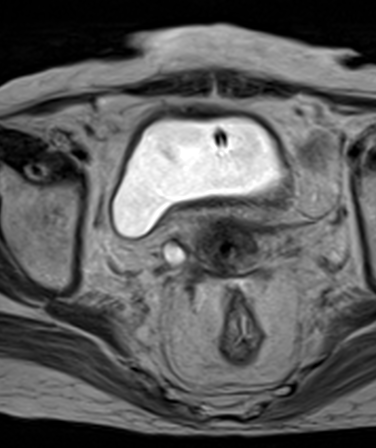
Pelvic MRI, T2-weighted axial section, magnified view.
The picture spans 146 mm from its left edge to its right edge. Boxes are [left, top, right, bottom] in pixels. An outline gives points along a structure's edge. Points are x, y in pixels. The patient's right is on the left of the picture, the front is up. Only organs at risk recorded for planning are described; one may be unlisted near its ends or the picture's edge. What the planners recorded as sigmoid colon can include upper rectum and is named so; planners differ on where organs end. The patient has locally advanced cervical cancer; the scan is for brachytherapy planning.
Organs at risk on this slice: the bladder and the rectum.
On this image:
- Bladder: box [112, 103, 295, 236]
- Rectum: box [220, 291, 265, 362]